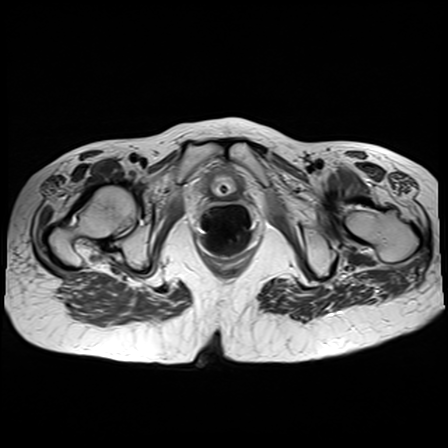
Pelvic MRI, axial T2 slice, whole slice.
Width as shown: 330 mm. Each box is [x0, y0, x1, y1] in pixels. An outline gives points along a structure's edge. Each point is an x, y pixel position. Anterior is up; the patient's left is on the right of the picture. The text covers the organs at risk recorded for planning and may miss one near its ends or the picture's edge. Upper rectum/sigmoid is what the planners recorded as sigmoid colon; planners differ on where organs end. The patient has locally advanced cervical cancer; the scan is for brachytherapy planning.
The slice passes about 2 cm caudal to the center of the femoral heads. The rectum is 40 x 20 mm in width and depth here.
The urinary bladder is seen at outline 221,167 228,167 235,171 242,178 244,188 231,199 216,200 206,193 205,184 210,174.
The rectum is seen at outline 251,249 254,249 256,254 237,272 231,275 223,275 221,273 219,273 203,261 203,256 206,254 214,259 228,261 230,259 237,258.